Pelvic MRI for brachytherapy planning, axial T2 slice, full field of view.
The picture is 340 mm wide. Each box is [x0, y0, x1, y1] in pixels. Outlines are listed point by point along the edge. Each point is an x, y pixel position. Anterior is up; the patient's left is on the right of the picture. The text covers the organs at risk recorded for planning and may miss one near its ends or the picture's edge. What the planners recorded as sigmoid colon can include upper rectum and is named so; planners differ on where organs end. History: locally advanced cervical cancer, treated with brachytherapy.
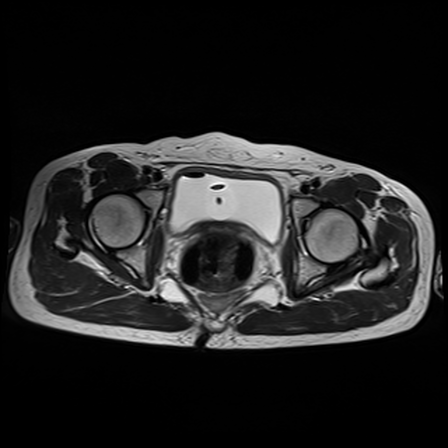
The slice passes near the widest part of the femoral heads. This slice includes the bladder, the rectum and both femoral heads.
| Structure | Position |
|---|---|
| bladder | outline 185,167 212,167 265,174 272,178 280,188 284,202 279,238 273,244 268,242 247,224 227,220 199,221 182,234 172,234 167,228 172,178 177,171 |
| rectum | outline 237,289 240,289 242,291 242,294 238,298 224,305 217,312 213,312 209,310 199,298 202,294 205,294 207,297 210,296 223,296 224,294 233,293 |
| right femoral head | outline 112,195 130,198 143,214 140,234 128,245 112,247 102,242 93,226 95,205 102,196 |
| left femoral head | outline 325,209 343,212 353,220 356,226 354,248 346,256 338,261 325,261 317,258 305,242 307,228 |